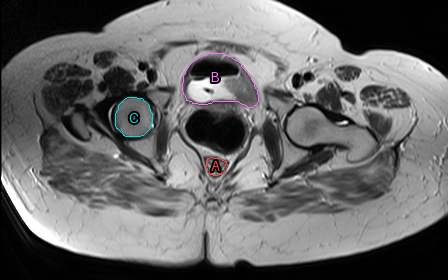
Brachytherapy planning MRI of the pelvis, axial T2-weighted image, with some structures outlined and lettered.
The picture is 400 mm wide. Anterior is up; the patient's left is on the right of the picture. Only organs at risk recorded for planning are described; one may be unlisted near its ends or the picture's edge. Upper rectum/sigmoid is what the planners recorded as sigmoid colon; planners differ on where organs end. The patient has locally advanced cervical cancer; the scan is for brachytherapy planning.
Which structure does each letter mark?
A: rectum
B: urinary bladder
C: right femoral head
The slice passes about 0.5 cm below the center of the femoral heads. The urinary bladder and the rectum lie 48 mm apart at their closest.